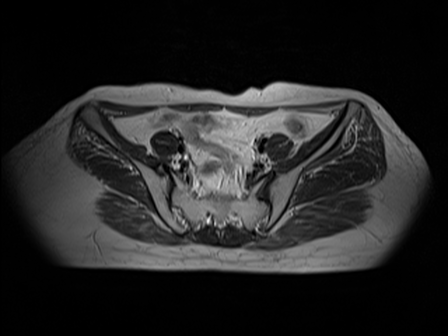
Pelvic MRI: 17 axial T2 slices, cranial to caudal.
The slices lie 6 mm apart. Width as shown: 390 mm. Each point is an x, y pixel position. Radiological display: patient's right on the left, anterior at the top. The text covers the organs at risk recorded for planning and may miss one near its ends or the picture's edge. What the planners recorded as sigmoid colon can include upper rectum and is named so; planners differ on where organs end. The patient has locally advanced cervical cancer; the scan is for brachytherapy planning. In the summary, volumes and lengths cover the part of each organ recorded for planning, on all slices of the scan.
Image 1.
The slice passes about 8 cm cranial to the center of the femoral heads. Points: upper rectum/sigmoid (205, 123). The upper rectum/sigmoid lies to the patient's right of the midline.
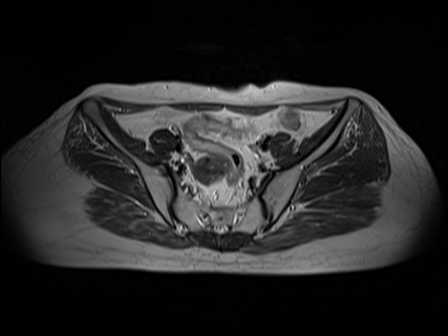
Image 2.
The slice passes about 7 cm cranial to the center of the femoral heads. Points: upper rectum/sigmoid (193, 123).
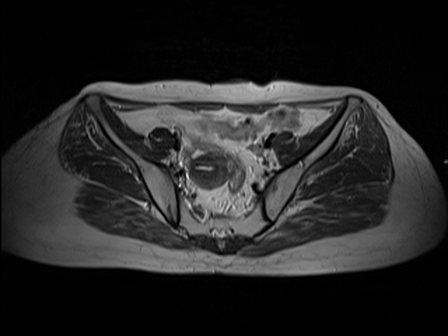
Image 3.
Level: about 6.5 cm above the center of the femoral heads. Points: upper rectum/sigmoid (238, 177). The upper rectum/sigmoid lies to the patient's left of the midline.
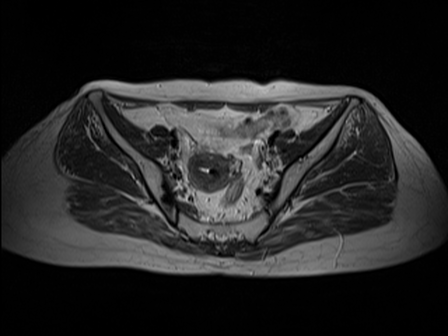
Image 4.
Level: about 6 cm above the center of the femoral heads. Points: upper rectum/sigmoid (235, 189).
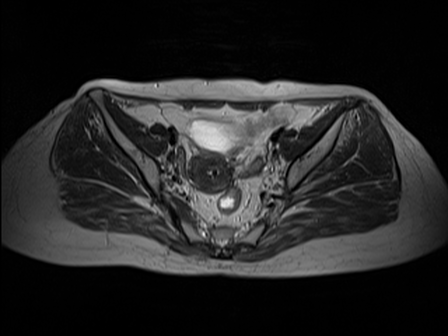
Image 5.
This image is taken about 5.5 cm cranial to the center of the femoral heads. Points: urinary bladder (210, 135), rectum (230, 202).
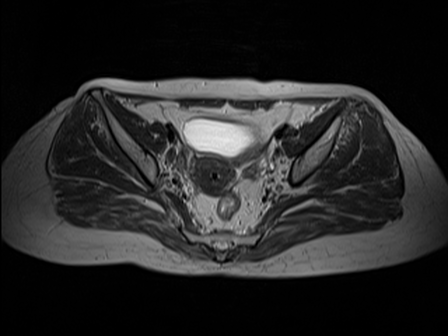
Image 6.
This image is taken about 5 cm above the center of the femoral heads. Points: urinary bladder (226, 137), rectum (227, 207). The urinary bladder is 66 x 38 mm in width and depth on this image.
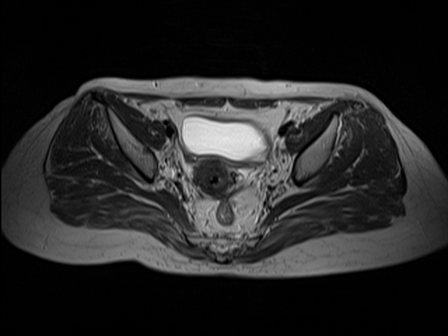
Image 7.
This image is taken about 4 cm above the center of the femoral heads. Points: urinary bladder (238, 140), rectum (224, 214). The urinary bladder is 78 x 41 mm in width and depth on this image.
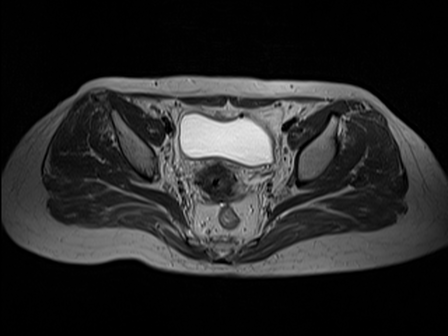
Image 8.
The slice passes about 3.5 cm cranial to the center of the femoral heads. Points: urinary bladder (242, 140), rectum (227, 219).
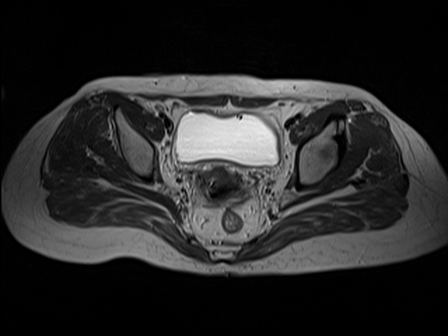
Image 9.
The slice passes about 3 cm cranial to the center of the femoral heads. Points: urinary bladder (247, 139), rectum (231, 223).
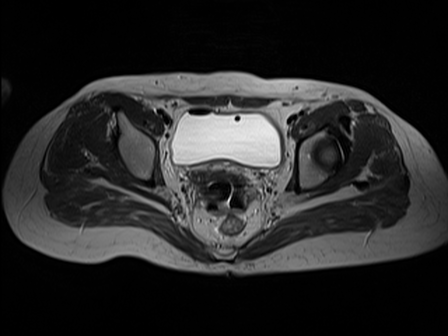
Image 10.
Level: about 2.5 cm cranial to the center of the femoral heads. Points: urinary bladder (251, 139), rectum (233, 224), left femoral head (326, 153). The rectum is 21 x 18 mm in width and depth here.
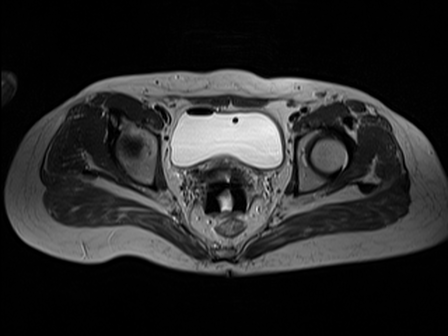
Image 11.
The slice passes about 2 cm cranial to the center of the femoral heads. Points: urinary bladder (255, 139), rectum (233, 227), right femoral head (132, 147), left femoral head (328, 154). The rectum is 26 x 17 mm in width and depth here.
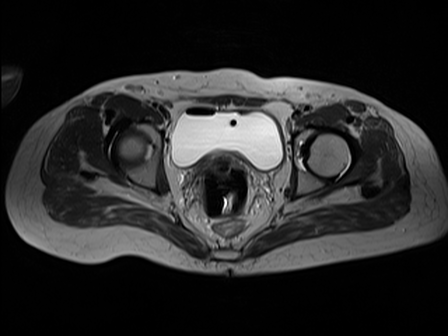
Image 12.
Level: about 1 cm above the center of the femoral heads. Points: urinary bladder (256, 136), rectum (228, 228), right femoral head (132, 149), left femoral head (329, 153).
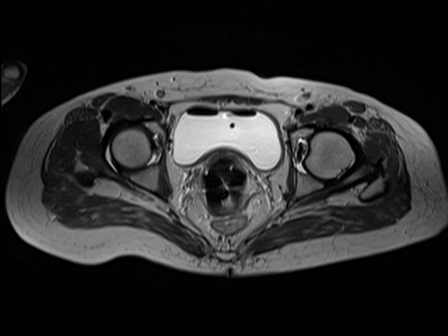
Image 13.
The slice passes about 0.5 cm above the center of the femoral heads. Points: urinary bladder (256, 135), rectum (230, 224), right femoral head (132, 147), left femoral head (329, 156). The urinary bladder and the rectum lie 41 mm apart at their closest.
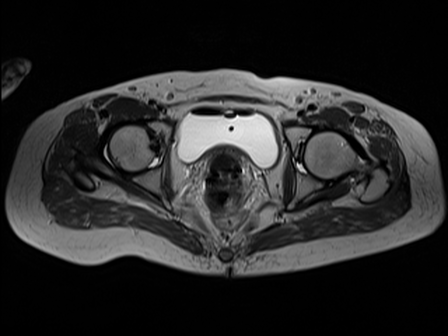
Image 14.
Level: near the widest part of the femoral heads. Points: urinary bladder (205, 128), rectum (224, 220), right femoral head (132, 147), left femoral head (328, 154).
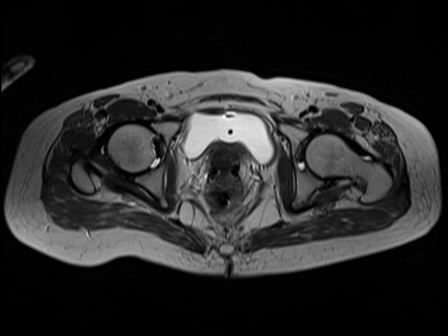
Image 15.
This image is taken about 0.5 cm below the center of the femoral heads. Points: urinary bladder (209, 123), rectum (223, 217), right femoral head (133, 149).
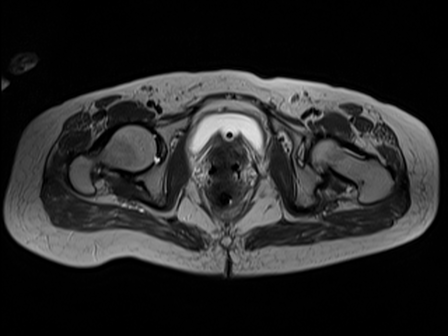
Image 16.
This image is taken about 1 cm below the center of the femoral heads. Points: urinary bladder (228, 125), rectum (235, 212). The urinary bladder and the rectum lie 48 mm apart at their closest.
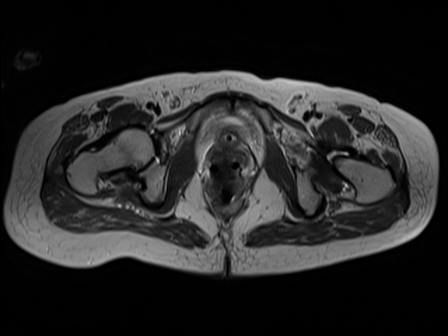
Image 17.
This image is taken about 2 cm caudal to the center of the femoral heads. Points: urinary bladder (233, 121).
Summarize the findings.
- Urinary bladder, as recorded: about 227 mL, 7.8 cm tall.
- The recorded part of the rectum is 7.2 cm tall, about 22 mL.
- Upper rectum/sigmoid, recorded part: about 17 mL over 2.4 cm in height.
- The rectum is deepest on image 5 (23 mm front to back).
- The femoral heads are widest near image 14.